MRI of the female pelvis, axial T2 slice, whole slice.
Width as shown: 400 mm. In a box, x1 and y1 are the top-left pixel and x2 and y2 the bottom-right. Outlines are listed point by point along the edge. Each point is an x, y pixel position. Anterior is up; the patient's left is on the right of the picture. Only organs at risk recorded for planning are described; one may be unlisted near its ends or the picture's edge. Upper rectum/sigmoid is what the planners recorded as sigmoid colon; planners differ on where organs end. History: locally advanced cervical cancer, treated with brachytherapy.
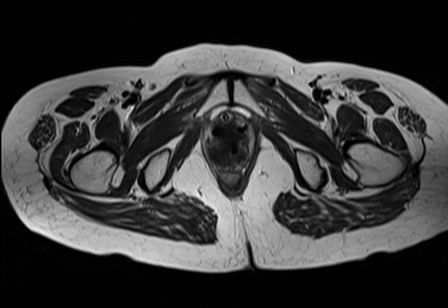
Level: about 4 cm below the center of the femoral heads. The rectum measures 22 x 18 mm (width x depth).
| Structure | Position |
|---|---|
| rectum | outline 220,171 238,174 241,177 240,186 237,189 231,189 226,184 224,184 217,175 |